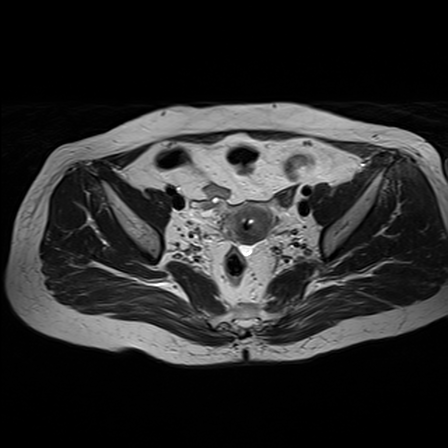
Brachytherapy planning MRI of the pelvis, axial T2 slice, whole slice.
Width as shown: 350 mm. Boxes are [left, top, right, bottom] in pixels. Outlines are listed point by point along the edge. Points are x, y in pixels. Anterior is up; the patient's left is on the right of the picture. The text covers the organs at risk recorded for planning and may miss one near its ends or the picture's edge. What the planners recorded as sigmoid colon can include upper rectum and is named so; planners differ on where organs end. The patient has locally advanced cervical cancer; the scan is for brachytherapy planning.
This image is taken about 5 cm above the center of the femoral heads. The upper rectum/sigmoid colon lies to the patient's right of the midline.
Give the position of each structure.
The upper rectum/sigmoid colon occupies box [224, 245, 244, 285].